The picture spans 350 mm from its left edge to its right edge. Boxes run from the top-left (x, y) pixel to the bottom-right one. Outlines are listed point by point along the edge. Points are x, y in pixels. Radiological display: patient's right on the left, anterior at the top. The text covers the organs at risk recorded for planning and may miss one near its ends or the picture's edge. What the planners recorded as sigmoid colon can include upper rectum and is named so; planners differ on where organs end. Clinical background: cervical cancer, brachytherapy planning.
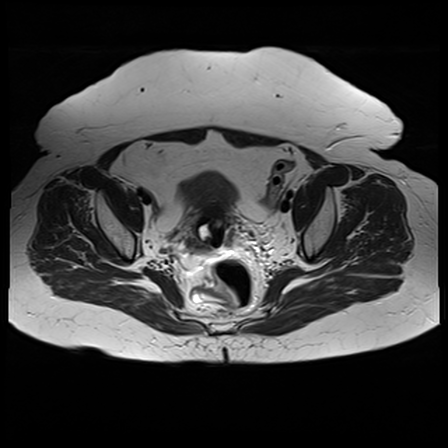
Pelvic MRI for brachytherapy planning, axial T2-weighted image, full field of view.
The slice passes about 4.5 cm cranial to the center of the femoral heads. The rectum measures 49 x 38 mm (width x depth).
[{"name": "rectum", "at": "outline 220,259 241,261 248,266 251,272 251,296 248,301 241,307 226,307 213,303 198,304 191,301 189,298 191,289 202,280 209,265"}]